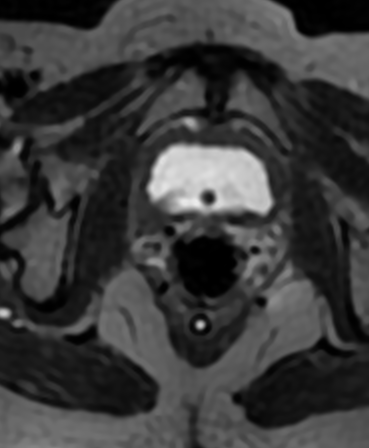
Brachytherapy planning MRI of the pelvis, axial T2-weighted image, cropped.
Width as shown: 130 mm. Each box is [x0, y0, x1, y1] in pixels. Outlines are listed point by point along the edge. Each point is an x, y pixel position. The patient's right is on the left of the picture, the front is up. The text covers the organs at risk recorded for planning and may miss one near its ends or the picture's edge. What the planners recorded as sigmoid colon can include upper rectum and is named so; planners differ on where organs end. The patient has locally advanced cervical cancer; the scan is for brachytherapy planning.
Organs at risk on this slice: the urinary bladder and the rectum.
The urinary bladder is seen at outline 184,130 226,130 264,148 282,176 274,208 262,218 236,218 148,206 140,190 142,166 152,148.
The rectum occupies outline 234,294 240,296 242,306 214,334 194,334 180,326 178,318 170,306 172,300 176,298 180,298 192,306 210,306 226,302.